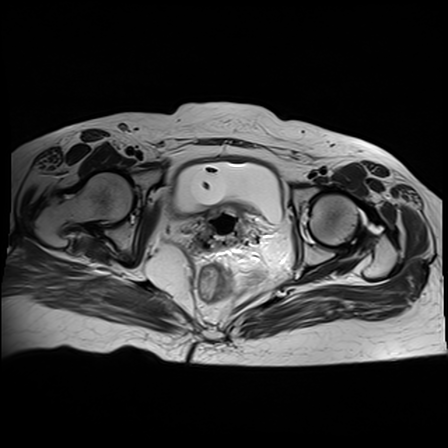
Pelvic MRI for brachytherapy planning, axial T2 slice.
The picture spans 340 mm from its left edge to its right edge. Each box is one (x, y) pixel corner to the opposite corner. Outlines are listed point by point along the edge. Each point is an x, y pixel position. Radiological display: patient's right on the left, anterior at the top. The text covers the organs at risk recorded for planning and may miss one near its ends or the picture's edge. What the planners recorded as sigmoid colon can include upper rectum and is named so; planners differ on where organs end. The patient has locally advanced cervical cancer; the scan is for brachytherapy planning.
The slice passes about 1 cm below the center of the femoral heads. The bladder measures 8.5 x 5.1 cm (width x depth). The bladder and the rectum lie 40 mm apart at their closest.
The bladder lies at box (172, 157) to (283, 223).
The rectum is seen at box (197, 262) to (233, 303).
The left femoral head lies at box (311, 195) to (357, 244).